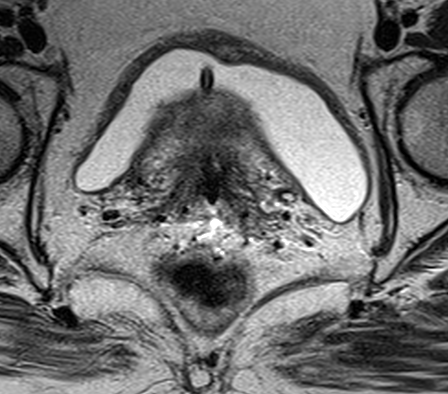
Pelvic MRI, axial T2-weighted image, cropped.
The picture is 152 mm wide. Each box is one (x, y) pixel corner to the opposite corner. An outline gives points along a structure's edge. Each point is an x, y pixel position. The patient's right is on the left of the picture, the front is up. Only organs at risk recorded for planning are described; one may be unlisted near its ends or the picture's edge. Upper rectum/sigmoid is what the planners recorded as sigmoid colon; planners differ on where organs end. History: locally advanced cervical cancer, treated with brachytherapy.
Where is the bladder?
Outline 166,30 238,32 321,78 346,105 365,148 368,190 361,206 343,221 328,218 275,157 254,111 212,87 184,96 103,190 89,194 76,186 74,168 116,76 137,48.
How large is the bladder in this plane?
The bladder measures 10.1 x 6.6 cm (width x depth).
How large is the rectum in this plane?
The rectum measures 3.3 x 3.1 cm (width x depth).
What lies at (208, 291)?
Rectum.
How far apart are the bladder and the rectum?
A gap of 29 mm separates the bladder from the rectum on this image.